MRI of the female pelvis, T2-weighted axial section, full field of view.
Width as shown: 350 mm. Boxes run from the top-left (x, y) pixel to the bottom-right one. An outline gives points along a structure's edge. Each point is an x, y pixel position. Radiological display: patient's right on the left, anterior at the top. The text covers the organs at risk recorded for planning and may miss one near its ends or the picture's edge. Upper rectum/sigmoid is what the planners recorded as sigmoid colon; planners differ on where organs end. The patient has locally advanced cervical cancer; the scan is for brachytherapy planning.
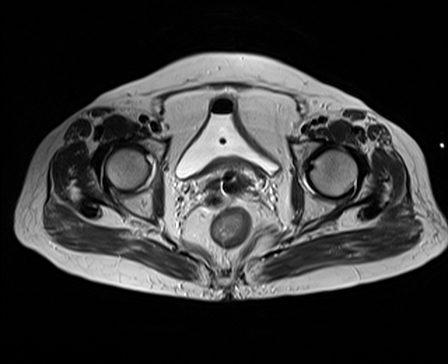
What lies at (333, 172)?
Left femoral head.
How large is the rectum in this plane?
The rectum is 32 x 34 mm in width and depth here.
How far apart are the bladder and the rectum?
A gap of 32 mm separates the bladder from the rectum on this image.
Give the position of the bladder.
Outline 224,93 235,97 247,130 276,158 280,168 270,175 247,160 228,158 217,161 195,177 177,179 174,168 186,144 207,119 210,101.
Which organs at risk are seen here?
This slice includes the bladder, the rectum and both femoral heads.
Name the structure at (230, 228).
Rectum.